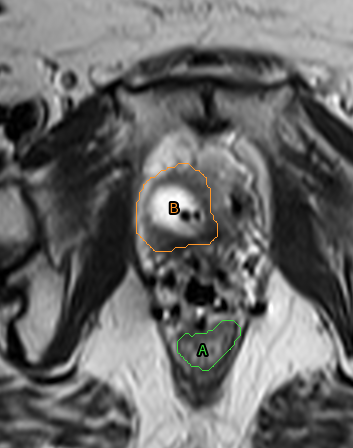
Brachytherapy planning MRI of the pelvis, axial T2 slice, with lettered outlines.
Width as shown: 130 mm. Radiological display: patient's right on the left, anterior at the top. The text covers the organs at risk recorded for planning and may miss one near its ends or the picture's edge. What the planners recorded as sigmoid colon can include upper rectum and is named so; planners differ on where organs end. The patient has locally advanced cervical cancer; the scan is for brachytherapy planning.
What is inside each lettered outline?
A: rectum
B: urinary bladder
The urinary bladder is 30 x 32 mm in width and depth on this image.